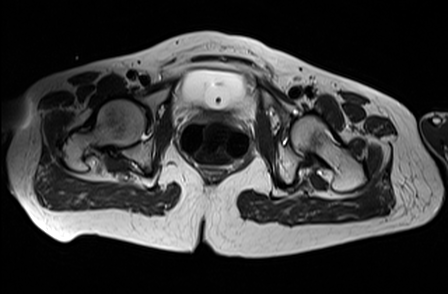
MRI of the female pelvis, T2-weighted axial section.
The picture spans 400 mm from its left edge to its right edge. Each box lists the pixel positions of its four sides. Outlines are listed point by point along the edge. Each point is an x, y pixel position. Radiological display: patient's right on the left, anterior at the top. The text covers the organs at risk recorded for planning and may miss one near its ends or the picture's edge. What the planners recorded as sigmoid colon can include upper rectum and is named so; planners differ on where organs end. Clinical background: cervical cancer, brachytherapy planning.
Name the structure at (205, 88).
Bladder.
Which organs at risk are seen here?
Organs at risk on this image: the bladder and the rectum.
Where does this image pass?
Level: about 1.5 cm below the center of the femoral heads.
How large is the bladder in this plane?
The bladder measures 5.9 x 3.8 cm (width x depth).
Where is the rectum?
Outline (205, 168) (210, 168) (212, 170) (213, 168) (220, 168) (223, 170) (224, 175) (223, 178) (220, 179) (217, 179) (216, 181) (207, 181) (202, 178) (200, 175) (202, 170).